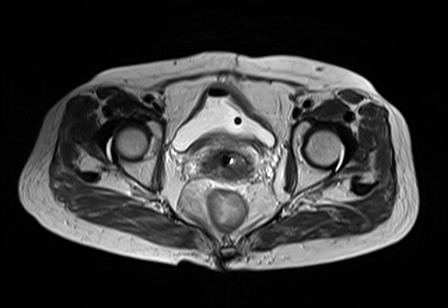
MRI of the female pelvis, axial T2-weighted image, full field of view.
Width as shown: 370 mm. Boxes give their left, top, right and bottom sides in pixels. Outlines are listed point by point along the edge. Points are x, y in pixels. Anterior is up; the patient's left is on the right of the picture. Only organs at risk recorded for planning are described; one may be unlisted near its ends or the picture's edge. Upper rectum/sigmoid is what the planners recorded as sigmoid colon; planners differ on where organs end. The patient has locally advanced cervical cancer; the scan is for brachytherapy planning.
This image is taken about 1 cm cranial to the center of the femoral heads. Organs at risk on this slice: the bladder, the rectum and both femoral heads. The bladder measures 88 x 59 mm (width x depth). The rectum is 36 x 37 mm in width and depth here. A gap of 38 mm separates the bladder from the rectum on this image.
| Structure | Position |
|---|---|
| bladder | box left=171, top=81, right=276, bottom=152 |
| rectum | box left=206, top=188, right=248, bottom=231 |
| right femoral head | box left=115, top=127, right=146, bottom=159 |
| left femoral head | box left=304, top=130, right=342, bottom=166 |